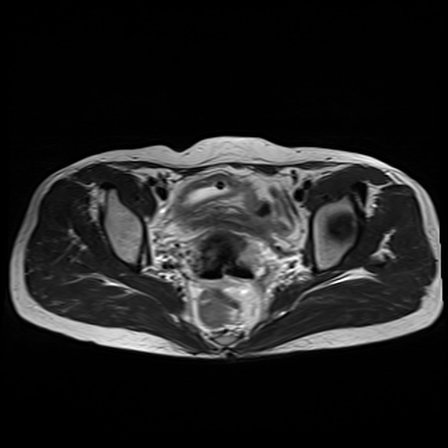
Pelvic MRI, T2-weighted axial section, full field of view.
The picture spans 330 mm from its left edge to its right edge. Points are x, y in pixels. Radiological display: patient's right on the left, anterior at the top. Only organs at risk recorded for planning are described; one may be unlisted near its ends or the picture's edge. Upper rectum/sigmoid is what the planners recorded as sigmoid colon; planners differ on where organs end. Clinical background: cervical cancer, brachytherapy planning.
Level: about 2.5 cm cranial to the center of the femoral heads. This slice includes the bladder and the rectum. The bladder is 55 x 30 mm in width and depth on this image.
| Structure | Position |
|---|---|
| bladder | (219, 186) |
| rectum | (216, 308) |